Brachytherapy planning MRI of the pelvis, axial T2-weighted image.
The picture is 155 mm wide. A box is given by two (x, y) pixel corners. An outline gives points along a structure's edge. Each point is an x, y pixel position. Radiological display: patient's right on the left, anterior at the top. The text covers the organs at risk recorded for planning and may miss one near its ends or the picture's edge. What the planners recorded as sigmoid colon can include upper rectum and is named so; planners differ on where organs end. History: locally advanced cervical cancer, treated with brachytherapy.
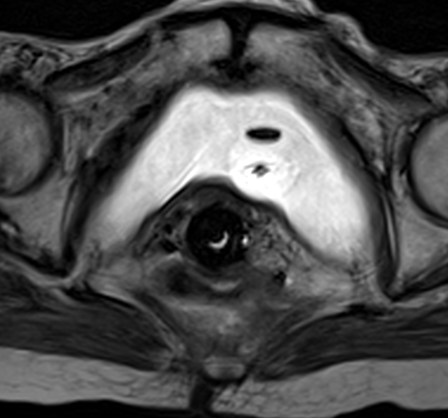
The urinary bladder is 102 x 67 mm in width and depth on this image.
On this image:
- Urinary bladder: box (78, 73)-(370, 266)
- Rectum: box (159, 265)-(290, 347)